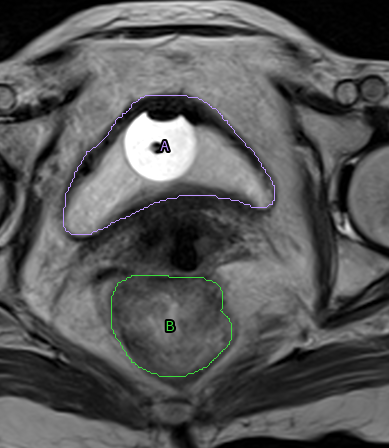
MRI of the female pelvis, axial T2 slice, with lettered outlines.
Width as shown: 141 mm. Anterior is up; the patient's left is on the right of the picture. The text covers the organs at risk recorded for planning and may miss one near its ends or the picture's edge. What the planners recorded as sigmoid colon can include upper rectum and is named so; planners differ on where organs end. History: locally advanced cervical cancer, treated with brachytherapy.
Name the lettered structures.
A: urinary bladder
B: rectum
A gap of 20 mm separates the urinary bladder from the rectum on this image.